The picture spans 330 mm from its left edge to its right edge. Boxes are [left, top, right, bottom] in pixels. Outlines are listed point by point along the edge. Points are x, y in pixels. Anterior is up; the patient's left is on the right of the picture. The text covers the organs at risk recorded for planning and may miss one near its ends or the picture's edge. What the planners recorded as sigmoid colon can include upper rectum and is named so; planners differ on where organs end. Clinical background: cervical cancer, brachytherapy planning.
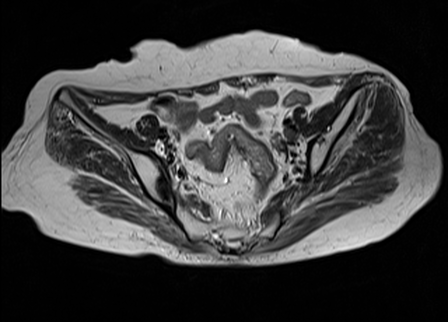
Pelvic MRI, axial T2-weighted image.
The slice passes about 5 cm above the center of the femoral heads. Organs at risk on this image: the upper rectum/sigmoid colon. The upper rectum/sigmoid colon lies across the midline.
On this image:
- Upper rectum/sigmoid colon: outline 226,126 241,128 269,149 275,172 259,198 255,192 261,184 254,177 248,160 237,150 227,165 217,172 198,160 185,157 185,147 193,139 212,144